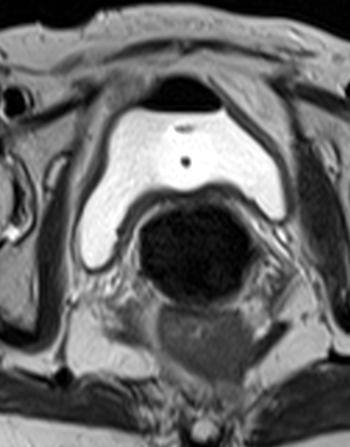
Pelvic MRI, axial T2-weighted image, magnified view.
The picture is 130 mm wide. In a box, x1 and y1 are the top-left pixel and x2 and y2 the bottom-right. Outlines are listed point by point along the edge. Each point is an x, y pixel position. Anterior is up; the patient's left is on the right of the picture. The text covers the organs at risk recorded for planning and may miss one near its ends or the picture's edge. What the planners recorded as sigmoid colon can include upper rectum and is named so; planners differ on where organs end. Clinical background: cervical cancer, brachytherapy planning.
The urinary bladder measures 80 x 73 mm (width x depth). A gap of 25 mm separates the urinary bladder from the rectum on this image.
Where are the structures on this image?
Urinary bladder: box x1=75 y1=72 x2=291 y2=269.
The rectum is seen at box x1=159 y1=303 x2=250 y2=378.